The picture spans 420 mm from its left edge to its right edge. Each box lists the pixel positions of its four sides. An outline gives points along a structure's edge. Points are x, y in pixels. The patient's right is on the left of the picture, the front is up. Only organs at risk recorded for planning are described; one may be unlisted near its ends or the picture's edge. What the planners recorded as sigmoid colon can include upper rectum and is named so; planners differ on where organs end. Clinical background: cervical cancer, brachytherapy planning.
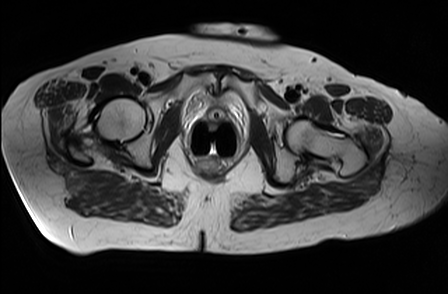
MRI of the female pelvis, axial T2-weighted image, whole slice.
The slice passes about 1 cm caudal to the center of the femoral heads. Organs at risk on this image: the rectum and the right femoral head.
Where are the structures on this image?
The rectum lies at box left=196, top=160, right=220, bottom=173.
The right femoral head lies at box left=99, top=101, right=142, bottom=140.